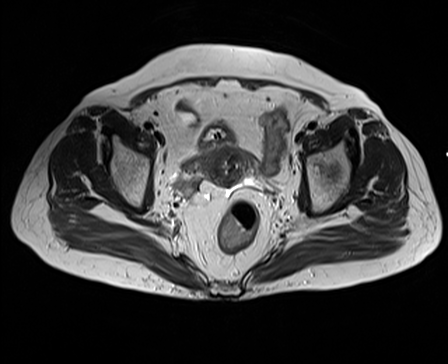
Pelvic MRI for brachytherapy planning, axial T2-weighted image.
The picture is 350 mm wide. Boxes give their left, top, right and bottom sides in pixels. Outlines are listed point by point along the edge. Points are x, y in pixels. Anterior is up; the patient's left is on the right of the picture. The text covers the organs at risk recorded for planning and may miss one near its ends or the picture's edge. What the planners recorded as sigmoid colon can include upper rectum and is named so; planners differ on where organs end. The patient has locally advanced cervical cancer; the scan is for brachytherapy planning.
The slice passes about 2.5 cm above the center of the femoral heads. Organs at risk on this image: the urinary bladder and the rectum. The urinary bladder measures 28 x 23 mm (width x depth). The rectum is 34 x 44 mm in width and depth here.
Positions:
- Urinary bladder: outline (213, 121) (221, 121) (233, 132) (234, 140) (231, 143) (214, 143) (209, 147) (202, 149) (199, 146) (199, 135)
- Rectum: outline (238, 199) (251, 200) (256, 206) (259, 224) (244, 249) (227, 254) (219, 244) (217, 230) (226, 210)